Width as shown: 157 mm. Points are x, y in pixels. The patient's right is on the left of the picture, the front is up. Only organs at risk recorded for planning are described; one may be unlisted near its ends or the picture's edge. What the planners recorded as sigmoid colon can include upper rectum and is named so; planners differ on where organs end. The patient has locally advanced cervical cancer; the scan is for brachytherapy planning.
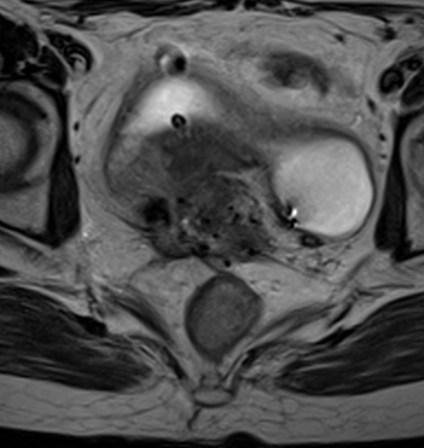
MRI of the female pelvis, axial T2 slice, magnified view.
The rectum is 27 x 31 mm in width and depth here.
[{"name": "bladder", "at": "(323, 184)"}, {"name": "rectum", "at": "(226, 308)"}]